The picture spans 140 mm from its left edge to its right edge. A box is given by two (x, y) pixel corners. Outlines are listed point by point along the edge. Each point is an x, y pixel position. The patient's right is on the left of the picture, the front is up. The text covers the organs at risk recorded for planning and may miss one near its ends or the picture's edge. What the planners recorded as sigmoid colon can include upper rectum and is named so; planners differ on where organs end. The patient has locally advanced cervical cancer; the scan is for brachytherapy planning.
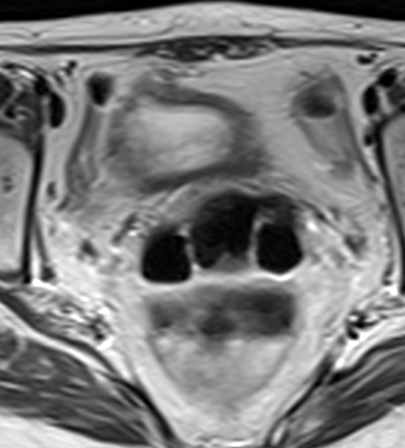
MRI of the female pelvis, axial T2 slice, close-up.
This slice includes the urinary bladder and the rectum.
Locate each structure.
The urinary bladder is seen at box (110, 75)-(265, 187).
The rectum lies at box (143, 277)-(303, 405).